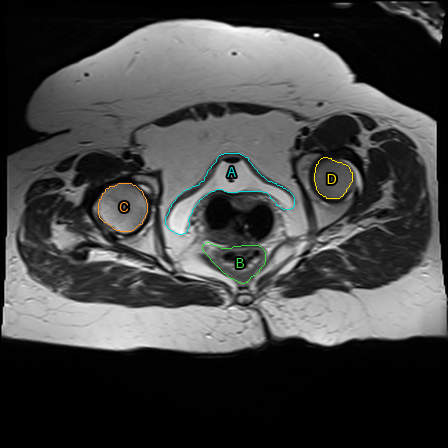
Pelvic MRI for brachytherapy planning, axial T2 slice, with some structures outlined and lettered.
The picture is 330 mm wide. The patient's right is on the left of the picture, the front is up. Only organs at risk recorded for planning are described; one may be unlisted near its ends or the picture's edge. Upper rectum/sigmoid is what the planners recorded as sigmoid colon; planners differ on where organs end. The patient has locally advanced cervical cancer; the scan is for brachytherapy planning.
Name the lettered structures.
A: bladder
B: rectum
C: right femoral head
D: left femoral head
This image is taken about 1 cm above the center of the femoral heads. The bladder is 9.6 x 6.1 cm in width and depth on this image. The rectum is 4.7 x 3.1 cm in width and depth here. A gap of 16 mm separates the bladder from the rectum on this image.